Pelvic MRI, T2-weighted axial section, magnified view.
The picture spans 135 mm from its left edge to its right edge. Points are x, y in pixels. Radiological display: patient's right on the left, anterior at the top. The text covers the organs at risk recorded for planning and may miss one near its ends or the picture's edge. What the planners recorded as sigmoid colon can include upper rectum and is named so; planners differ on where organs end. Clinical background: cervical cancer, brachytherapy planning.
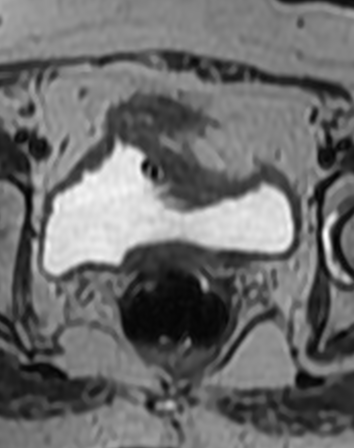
Organs at risk on this slice: the urinary bladder and the rectum.
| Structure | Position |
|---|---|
| urinary bladder | (132, 193) |
| rectum | (175, 362) |